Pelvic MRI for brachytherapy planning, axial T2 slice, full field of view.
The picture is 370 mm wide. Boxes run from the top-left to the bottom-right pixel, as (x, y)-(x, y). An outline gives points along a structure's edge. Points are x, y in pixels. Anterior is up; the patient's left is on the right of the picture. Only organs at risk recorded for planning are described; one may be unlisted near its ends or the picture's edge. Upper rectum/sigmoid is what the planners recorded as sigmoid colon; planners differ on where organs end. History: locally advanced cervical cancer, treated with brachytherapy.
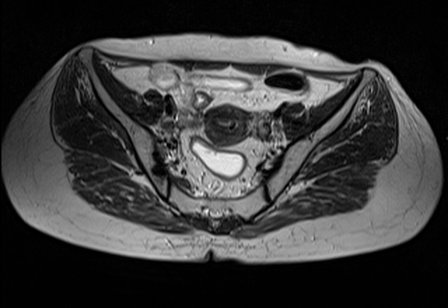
Level: about 6.5 cm above the center of the femoral heads. Organs at risk on this slice: the upper rectum/sigmoid. The upper rectum/sigmoid lies across the midline.
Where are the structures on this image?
Upper rectum/sigmoid: outline (193, 137) (202, 139) (209, 146) (220, 150) (241, 151) (245, 156) (244, 171) (234, 179) (220, 178) (210, 171) (192, 150).